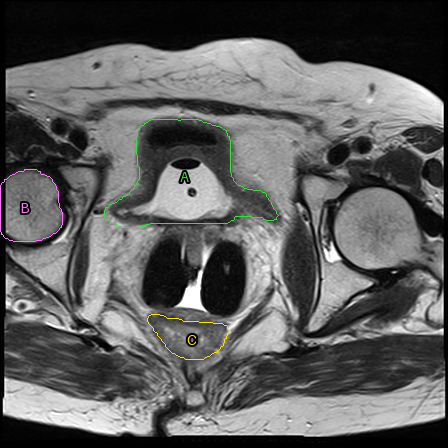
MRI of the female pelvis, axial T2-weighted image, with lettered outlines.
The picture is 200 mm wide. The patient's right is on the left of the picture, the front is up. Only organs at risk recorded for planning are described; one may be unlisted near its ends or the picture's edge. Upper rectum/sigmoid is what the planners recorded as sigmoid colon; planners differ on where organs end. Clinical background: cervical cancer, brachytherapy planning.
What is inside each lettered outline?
A: urinary bladder
B: right femoral head
C: rectum
This image is taken near the center of the femoral heads. The rectum measures 3.7 x 2.1 cm (width x depth).